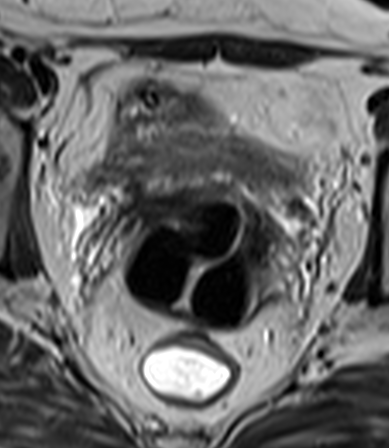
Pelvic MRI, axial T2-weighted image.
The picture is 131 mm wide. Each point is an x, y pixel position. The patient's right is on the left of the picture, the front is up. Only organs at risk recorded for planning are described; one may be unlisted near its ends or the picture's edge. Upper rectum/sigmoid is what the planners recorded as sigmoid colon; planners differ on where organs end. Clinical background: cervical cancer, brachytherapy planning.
The rectum is 32 x 25 mm in width and depth here.
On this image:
- Urinary bladder: (159, 128)
- Rectum: (204, 372)